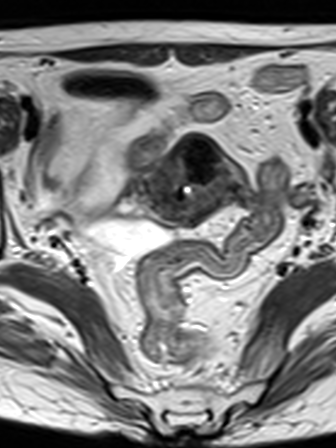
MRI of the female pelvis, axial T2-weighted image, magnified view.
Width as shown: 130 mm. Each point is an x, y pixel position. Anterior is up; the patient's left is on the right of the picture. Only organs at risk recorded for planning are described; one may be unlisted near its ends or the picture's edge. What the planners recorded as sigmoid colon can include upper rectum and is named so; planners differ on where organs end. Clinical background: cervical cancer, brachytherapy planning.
The upper rectum/sigmoid lies across the midline.
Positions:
- Upper rectum/sigmoid: (163, 299)